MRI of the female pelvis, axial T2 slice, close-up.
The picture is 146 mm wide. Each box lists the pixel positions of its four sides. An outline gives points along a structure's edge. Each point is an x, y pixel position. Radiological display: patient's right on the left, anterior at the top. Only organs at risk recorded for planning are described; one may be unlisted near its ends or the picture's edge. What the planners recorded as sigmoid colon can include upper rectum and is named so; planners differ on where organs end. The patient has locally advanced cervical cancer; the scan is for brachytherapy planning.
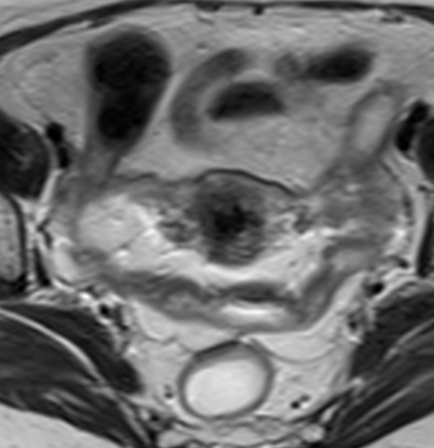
Organs at risk on this image: the rectum. The rectum measures 3.2 x 2.7 cm (width x depth).
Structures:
- Rectum: box left=178, top=341, right=272, bottom=420